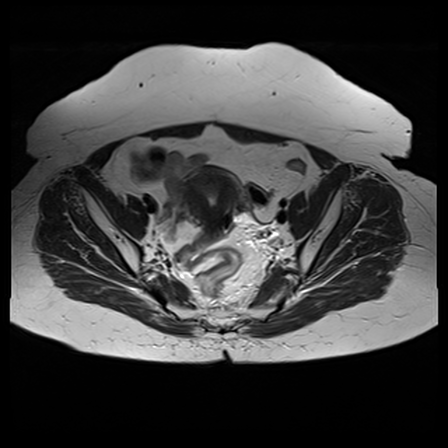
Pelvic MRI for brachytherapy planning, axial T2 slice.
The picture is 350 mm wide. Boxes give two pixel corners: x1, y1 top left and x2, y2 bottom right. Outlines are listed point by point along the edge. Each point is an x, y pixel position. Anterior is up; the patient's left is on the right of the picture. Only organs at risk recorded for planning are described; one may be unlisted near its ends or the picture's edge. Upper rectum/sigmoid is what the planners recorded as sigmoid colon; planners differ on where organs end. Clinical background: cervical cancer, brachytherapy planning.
Level: about 5.5 cm cranial to the center of the femoral heads. Organs at risk on this image: the upper rectum/sigmoid colon. The upper rectum/sigmoid colon is seen across the midline.
Upper rectum/sigmoid colon: outline 200,233 212,234 213,241 196,258 219,247 231,247 240,258 240,266 219,283 213,296 206,296 202,291 200,277 212,265 220,263 223,256 198,268 182,268 177,261 179,248 193,241.